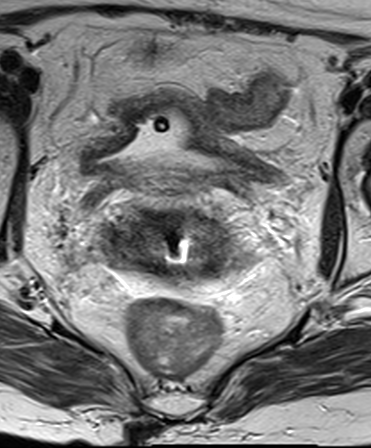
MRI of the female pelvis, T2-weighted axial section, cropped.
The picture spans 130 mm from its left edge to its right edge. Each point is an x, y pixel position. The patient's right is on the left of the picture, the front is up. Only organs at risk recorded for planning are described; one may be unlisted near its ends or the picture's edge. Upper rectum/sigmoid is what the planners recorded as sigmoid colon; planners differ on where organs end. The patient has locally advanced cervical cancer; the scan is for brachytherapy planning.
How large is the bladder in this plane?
The bladder is 7.4 x 4.1 cm in width and depth on this image.
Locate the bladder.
(170, 143).
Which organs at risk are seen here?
This slice includes the bladder and the rectum.
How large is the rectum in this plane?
The rectum measures 3.5 x 2.9 cm (width x depth).
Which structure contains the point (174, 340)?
Rectum.